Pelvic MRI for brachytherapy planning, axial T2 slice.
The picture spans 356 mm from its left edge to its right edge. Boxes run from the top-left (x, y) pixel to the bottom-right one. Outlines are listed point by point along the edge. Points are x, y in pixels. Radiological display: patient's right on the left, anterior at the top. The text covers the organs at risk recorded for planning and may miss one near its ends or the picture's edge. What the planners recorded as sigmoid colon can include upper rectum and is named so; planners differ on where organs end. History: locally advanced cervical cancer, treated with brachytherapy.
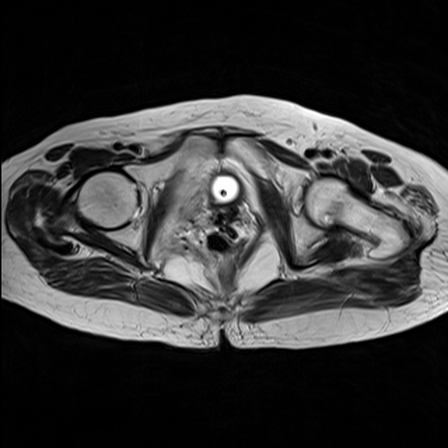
The slice passes about 1.5 cm caudal to the center of the femoral heads. The rectum is 32 x 46 mm in width and depth here.
The bladder is seen at outline 216,170 224,170 234,174 241,181 241,195 233,205 212,210 207,206 207,195 213,172.
The rectum occupies outline 210,233 217,233 233,244 241,240 245,242 234,265 233,283 228,289 221,284 213,256 206,247 206,237.
The right femoral head occupies outline 102,172 114,172 122,177 136,192 130,216 115,227 94,224 79,206 84,182.